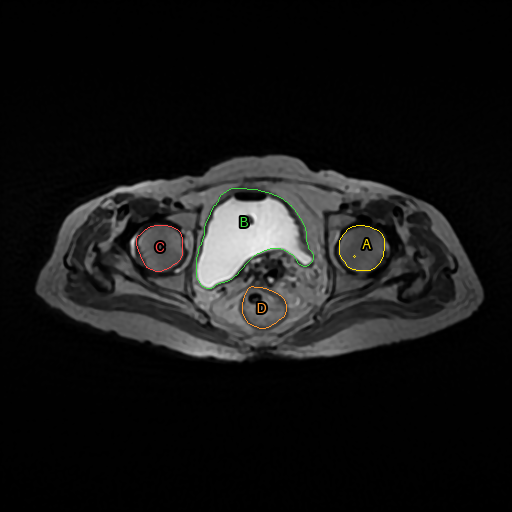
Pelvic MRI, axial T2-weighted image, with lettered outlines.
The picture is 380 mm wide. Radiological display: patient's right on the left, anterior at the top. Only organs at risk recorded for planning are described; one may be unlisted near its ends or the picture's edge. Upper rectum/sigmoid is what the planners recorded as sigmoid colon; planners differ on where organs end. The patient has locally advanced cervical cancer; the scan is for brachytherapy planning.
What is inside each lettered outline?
A: left femoral head
B: urinary bladder
C: right femoral head
D: rectum
This image is taken near the center of the femoral heads. The rectum is 3.3 x 3.2 cm in width and depth here. A gap of 13 mm separates the urinary bladder from the rectum on this image. On this section the femoral heads are 3.7 cm (right) and 3.6 cm (left) across.